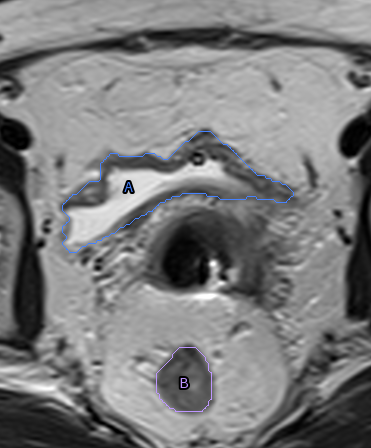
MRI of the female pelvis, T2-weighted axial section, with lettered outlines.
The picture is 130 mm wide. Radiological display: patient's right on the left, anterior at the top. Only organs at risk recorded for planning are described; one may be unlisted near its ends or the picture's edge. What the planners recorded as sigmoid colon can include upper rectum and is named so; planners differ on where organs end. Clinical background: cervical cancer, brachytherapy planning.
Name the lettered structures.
A: urinary bladder
B: rectum
The rectum is 20 x 23 mm in width and depth here.